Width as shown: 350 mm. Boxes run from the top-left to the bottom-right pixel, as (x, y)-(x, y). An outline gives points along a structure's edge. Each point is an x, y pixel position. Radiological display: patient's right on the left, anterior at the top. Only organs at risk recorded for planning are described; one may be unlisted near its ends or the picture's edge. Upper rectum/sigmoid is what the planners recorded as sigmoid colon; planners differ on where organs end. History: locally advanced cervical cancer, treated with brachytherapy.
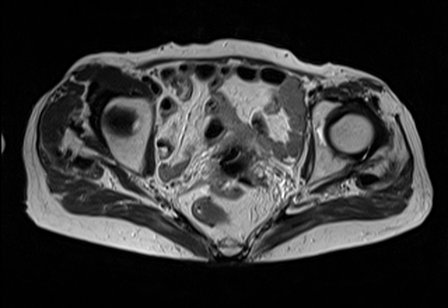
MRI of the female pelvis, axial T2-weighted image, whole slice.
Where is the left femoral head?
Outline (347, 114) (366, 114) (371, 121) (371, 137) (357, 150) (340, 151) (331, 143) (331, 126).
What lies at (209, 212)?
Rectum.
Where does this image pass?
The slice passes about 1.5 cm above the center of the femoral heads.
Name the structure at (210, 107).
Urinary bladder.
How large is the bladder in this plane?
The urinary bladder measures 1.2 x 1.1 cm (width x depth).
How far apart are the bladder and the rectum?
A gap of 66 mm separates the urinary bladder from the rectum on this image.